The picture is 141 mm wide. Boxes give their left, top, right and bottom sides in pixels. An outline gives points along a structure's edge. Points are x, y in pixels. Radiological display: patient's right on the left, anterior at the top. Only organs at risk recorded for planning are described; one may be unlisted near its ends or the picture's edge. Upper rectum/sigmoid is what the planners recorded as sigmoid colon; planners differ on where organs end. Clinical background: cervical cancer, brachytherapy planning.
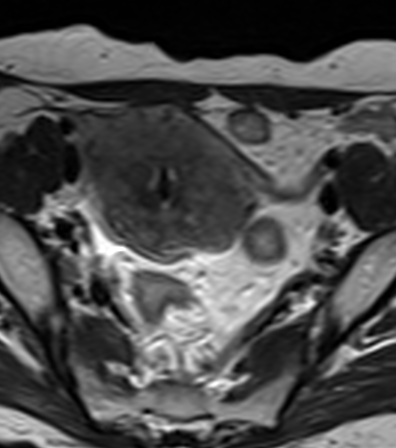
MRI of the female pelvis, axial T2 slice, magnified view.
Organs at risk on this image: the upper rectum/sigmoid. The upper rectum/sigmoid is seen to the patient's right of the midline.
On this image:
- Upper rectum/sigmoid: box left=134, top=271, right=190, bottom=321